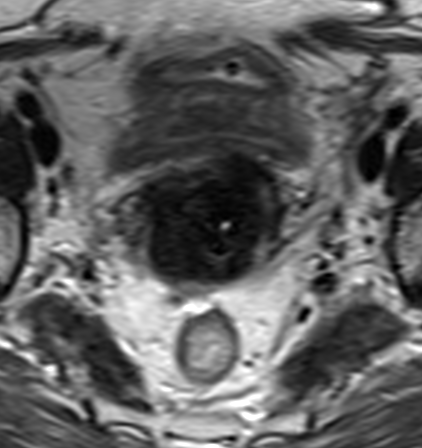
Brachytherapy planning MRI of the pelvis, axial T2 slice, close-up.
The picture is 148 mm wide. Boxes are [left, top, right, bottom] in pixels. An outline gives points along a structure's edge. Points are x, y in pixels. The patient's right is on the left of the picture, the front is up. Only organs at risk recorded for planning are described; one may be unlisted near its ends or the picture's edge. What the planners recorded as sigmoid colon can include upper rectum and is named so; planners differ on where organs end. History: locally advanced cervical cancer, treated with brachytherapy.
The bladder is 70 x 45 mm in width and depth on this image.
The bladder occupies outline 174,45 189,60 227,45 251,45 280,63 307,127 304,160 280,163 236,148 180,148 139,168 113,168 113,145 136,118 136,74 148,57.
The rectum is seen at outline 213,309 227,315 236,333 236,348 230,365 221,377 201,380 180,365 177,345 186,324 195,315.